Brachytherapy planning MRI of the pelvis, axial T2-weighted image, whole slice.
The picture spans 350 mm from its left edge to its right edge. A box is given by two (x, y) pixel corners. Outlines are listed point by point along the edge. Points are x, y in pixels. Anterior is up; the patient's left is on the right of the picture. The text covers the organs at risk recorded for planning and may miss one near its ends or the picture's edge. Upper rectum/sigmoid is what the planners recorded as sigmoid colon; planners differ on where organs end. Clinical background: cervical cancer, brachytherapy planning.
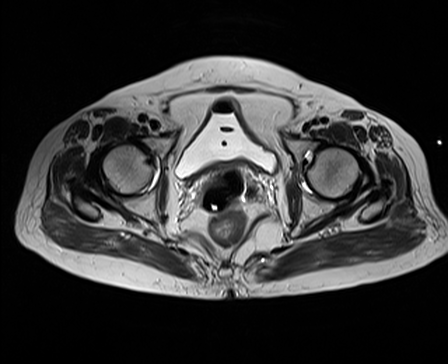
This image is taken near the center of the femoral heads. The rectum measures 28 x 28 mm (width x depth). A gap of 36 mm separates the bladder from the rectum on this image. In this plane the right femoral head is 40 mm across and the left 42 mm.
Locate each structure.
The bladder lies at box (175, 97)-(279, 178).
Rectum: box (210, 210)-(245, 245).
Right femoral head: box (104, 144)-(150, 192).
The left femoral head occupies box (307, 147)-(357, 196).